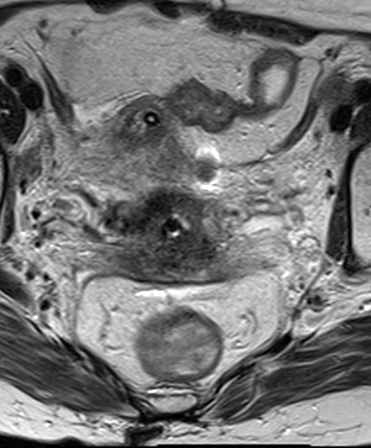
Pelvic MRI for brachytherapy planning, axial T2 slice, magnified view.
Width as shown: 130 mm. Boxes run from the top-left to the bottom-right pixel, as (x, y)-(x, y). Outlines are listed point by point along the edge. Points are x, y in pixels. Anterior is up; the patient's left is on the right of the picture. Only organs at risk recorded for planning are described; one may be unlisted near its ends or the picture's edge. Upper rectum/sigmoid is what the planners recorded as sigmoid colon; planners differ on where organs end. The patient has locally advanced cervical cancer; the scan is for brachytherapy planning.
Organs at risk on this slice: the bladder and the rectum. The bladder measures 2.6 x 2.1 cm (width x depth). The rectum is 2.8 x 2.5 cm in width and depth here.
[{"name": "bladder", "at": "box (100, 98)-(174, 156)"}, {"name": "rectum", "at": "box (141, 307)-(220, 377)"}]